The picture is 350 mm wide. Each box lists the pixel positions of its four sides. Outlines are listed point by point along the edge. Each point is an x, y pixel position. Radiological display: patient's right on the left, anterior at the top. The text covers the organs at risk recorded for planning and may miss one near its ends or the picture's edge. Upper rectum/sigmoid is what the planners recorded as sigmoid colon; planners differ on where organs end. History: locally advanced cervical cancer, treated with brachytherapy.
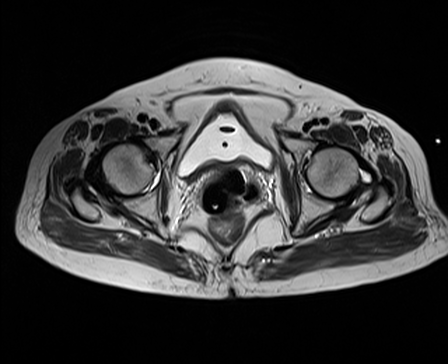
Pelvic MRI for brachytherapy planning, axial T2-weighted image, full field of view.
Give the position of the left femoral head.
Outline (328, 147) (347, 150) (357, 164) (357, 178) (353, 186) (339, 198) (318, 193) (307, 178) (307, 170) (314, 157).
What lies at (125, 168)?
Right femoral head.
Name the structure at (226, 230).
Rectum.
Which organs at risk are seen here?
Organs at risk on this slice: the urinary bladder, the rectum and both femoral heads.
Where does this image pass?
The slice passes near the center of the femoral heads.
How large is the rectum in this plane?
The rectum is 27 x 26 mm in width and depth here.